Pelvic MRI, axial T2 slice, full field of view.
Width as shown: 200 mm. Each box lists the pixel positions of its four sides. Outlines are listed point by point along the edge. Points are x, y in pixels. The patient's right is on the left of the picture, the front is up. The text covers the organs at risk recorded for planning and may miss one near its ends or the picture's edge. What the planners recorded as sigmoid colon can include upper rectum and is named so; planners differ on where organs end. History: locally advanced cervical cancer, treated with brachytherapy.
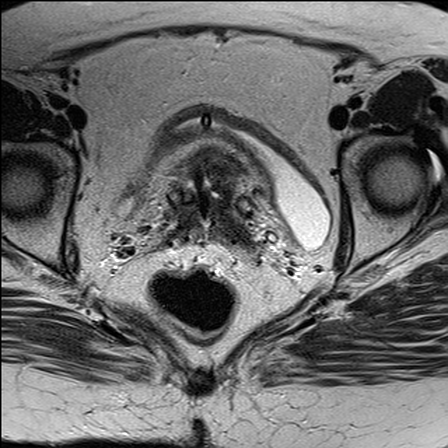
Level: about 1 cm cranial to the center of the femoral heads. Organs at risk on this slice: the bladder, the rectum and both femoral heads. The rectum measures 42 x 34 mm (width x depth). The bladder and the rectum lie 26 mm apart at their closest.
The bladder is seen at outline (195, 104) (223, 107) (251, 121) (304, 161) (329, 210) (331, 230) (321, 251) (298, 248) (275, 207) (272, 177) (259, 158) (223, 140) (200, 139) (177, 151) (161, 165) (135, 216) (115, 217) (116, 203) (140, 172) (154, 136) (172, 115).
The rectum occupies outline (198, 266) (207, 268) (230, 283) (238, 296) (234, 315) (221, 333) (209, 342) (186, 336) (167, 317) (156, 311) (146, 296) (146, 283) (153, 272) (189, 272).
The right femoral head occupies outline (10, 164) (20, 164) (31, 168) (41, 177) (41, 188) (37, 196) (30, 205) (24, 207) (7, 206) (0, 198) (0, 172).
The left femoral head occupies outline (395, 154) (415, 170) (416, 185) (409, 198) (392, 203) (378, 199) (371, 185) (371, 174) (381, 163).